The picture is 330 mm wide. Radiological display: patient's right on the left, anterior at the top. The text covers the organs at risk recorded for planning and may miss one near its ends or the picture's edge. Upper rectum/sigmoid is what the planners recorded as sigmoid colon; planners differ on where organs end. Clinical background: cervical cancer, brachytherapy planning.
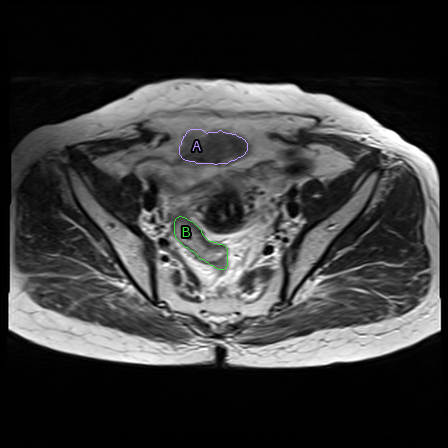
Pelvic MRI for brachytherapy planning, axial T2 slice, with some structures outlined and lettered.
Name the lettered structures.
A: urinary bladder
B: upper rectum/sigmoid colon
Level: about 5.5 cm above the center of the femoral heads. The upper rectum/sigmoid colon lies to the patient's right of the midline.